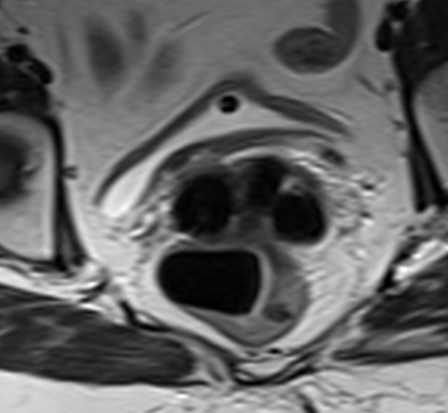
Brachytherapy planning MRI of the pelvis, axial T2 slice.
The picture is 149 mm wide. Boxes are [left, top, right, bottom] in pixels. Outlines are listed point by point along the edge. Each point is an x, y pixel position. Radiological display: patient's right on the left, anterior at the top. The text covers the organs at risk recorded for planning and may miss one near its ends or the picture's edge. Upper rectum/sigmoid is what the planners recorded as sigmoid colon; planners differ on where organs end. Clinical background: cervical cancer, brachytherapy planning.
The rectum measures 5.1 x 3.6 cm (width x depth).
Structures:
- Urinary bladder: outline 225,69 252,72 259,88 271,97 296,97 318,107 324,116 342,125 342,141 321,144 293,131 231,131 169,169 131,209 119,212 100,206 97,190 116,156
- Rectum: box [158, 236, 309, 343]